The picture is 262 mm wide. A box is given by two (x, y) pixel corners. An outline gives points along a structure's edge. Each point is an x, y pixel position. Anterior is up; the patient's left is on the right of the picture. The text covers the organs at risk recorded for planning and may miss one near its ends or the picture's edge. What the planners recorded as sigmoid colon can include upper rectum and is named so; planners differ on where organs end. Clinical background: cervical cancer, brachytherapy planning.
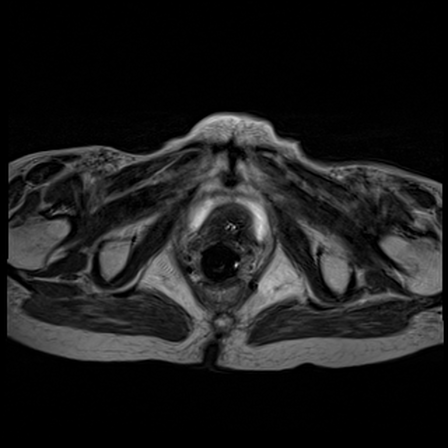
Pelvic MRI for brachytherapy planning, axial T2-weighted image, full field of view.
The slice passes about 2 cm below the center of the femoral heads. This slice includes the urinary bladder and the rectum. The urinary bladder measures 52 x 33 mm (width x depth). The rectum measures 34 x 16 mm (width x depth).
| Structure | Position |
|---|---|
| urinary bladder | outline (212, 189) (238, 189) (259, 196) (266, 205) (270, 216) (269, 240) (265, 244) (261, 244) (256, 240) (255, 223) (249, 212) (241, 207) (219, 207) (210, 213) (193, 233) (189, 233) (184, 227) (184, 217) (188, 203) (196, 195) |
| rectum | outline (198, 282) (205, 283) (213, 290) (245, 283) (249, 287) (249, 293) (241, 303) (234, 307) (214, 307) (207, 303) (199, 303) (195, 298) (193, 286) |